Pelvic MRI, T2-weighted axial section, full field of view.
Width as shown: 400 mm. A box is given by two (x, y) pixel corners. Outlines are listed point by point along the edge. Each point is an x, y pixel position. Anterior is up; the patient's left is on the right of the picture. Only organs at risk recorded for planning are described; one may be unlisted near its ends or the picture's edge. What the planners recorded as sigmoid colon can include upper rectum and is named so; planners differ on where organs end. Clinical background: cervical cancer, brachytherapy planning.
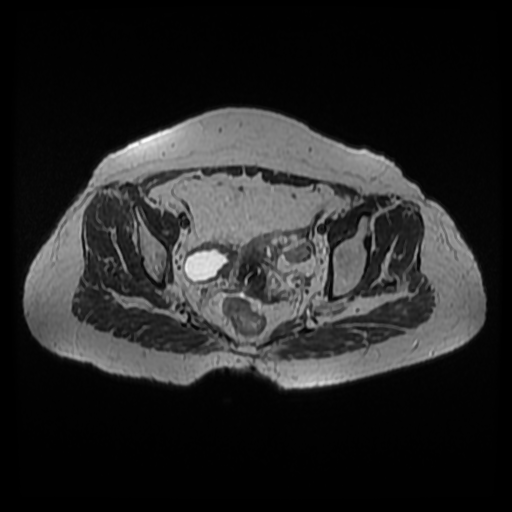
The slice passes about 2.5 cm cranial to the center of the femoral heads. The bladder measures 42 x 30 mm (width x depth). The rectum is 34 x 30 mm in width and depth here.
The bladder lies at outline (204, 243) (217, 243) (236, 252) (237, 256) (228, 275) (219, 274) (209, 280) (200, 281) (192, 281) (185, 275) (184, 261) (186, 256) (191, 250).
The rectum occupies outline (226, 296) (239, 296) (247, 300) (253, 311) (264, 316) (264, 328) (256, 333) (244, 333) (237, 330) (232, 320) (222, 312) (222, 300).